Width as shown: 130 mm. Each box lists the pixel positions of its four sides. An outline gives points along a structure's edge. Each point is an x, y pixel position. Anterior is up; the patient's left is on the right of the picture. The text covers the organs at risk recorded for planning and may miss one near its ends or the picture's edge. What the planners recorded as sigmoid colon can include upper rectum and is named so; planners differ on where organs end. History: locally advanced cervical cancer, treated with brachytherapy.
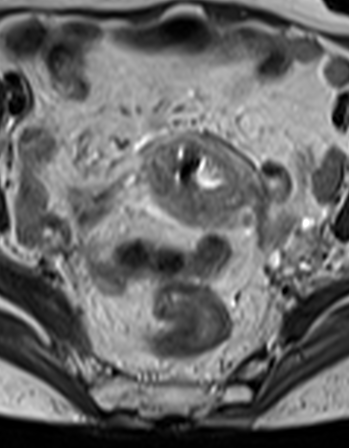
Pelvic MRI for brachytherapy planning, T2-weighted axial section.
This slice includes the upper rectum/sigmoid. The upper rectum/sigmoid is seen across the midline.
The upper rectum/sigmoid is seen at box left=85, top=232, right=231, bottom=354.